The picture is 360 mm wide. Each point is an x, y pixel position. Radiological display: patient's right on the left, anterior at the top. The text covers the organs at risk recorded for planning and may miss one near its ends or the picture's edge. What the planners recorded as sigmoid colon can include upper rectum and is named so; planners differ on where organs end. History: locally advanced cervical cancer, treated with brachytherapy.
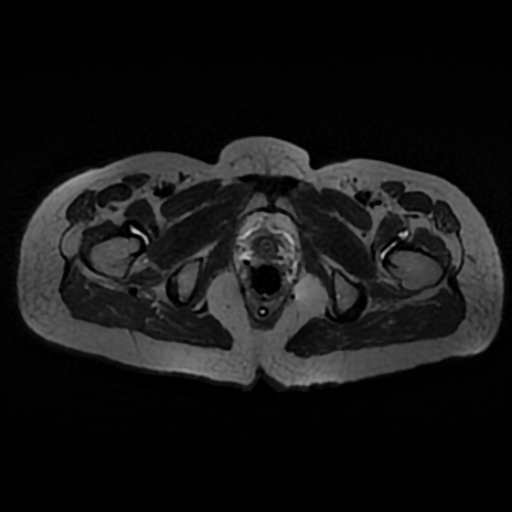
Pelvic MRI for brachytherapy planning, axial T2-weighted image, full field of view.
The slice passes about 3 cm below the center of the femoral heads. The rectum measures 2.7 x 1.8 cm (width x depth).
Structures:
- Rectum: (261, 309)